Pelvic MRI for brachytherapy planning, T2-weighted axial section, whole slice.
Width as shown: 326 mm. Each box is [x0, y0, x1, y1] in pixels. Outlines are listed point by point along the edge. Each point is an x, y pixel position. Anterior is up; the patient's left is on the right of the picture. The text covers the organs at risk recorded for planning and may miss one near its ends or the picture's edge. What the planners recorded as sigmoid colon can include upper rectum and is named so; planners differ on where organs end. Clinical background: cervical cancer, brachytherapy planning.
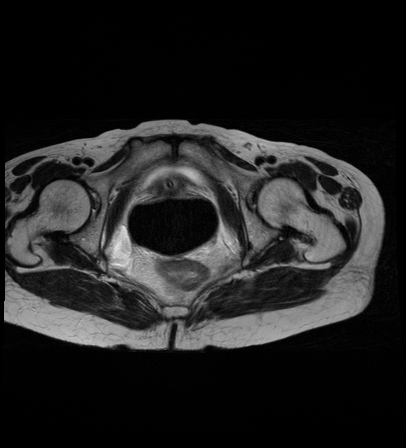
This image is taken about 1.5 cm below the center of the femoral heads. The bladder and the rectum lie 58 mm apart at their closest.
Structures:
- Bladder: box [138, 163, 206, 189]
- Rectum: box [154, 260, 208, 289]